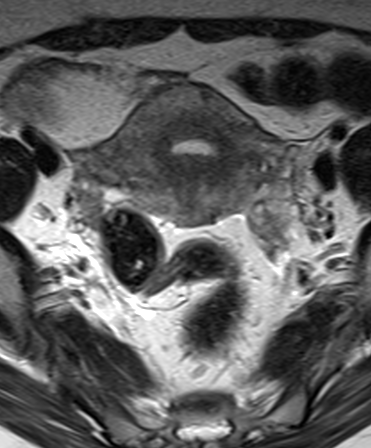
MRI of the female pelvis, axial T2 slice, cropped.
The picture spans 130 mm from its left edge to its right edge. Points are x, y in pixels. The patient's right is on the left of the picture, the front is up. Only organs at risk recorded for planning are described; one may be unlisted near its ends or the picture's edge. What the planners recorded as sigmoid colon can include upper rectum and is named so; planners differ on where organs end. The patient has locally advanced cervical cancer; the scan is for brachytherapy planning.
The upper rectum/sigmoid colon lies across the midline.
The upper rectum/sigmoid colon lies at (133, 247).